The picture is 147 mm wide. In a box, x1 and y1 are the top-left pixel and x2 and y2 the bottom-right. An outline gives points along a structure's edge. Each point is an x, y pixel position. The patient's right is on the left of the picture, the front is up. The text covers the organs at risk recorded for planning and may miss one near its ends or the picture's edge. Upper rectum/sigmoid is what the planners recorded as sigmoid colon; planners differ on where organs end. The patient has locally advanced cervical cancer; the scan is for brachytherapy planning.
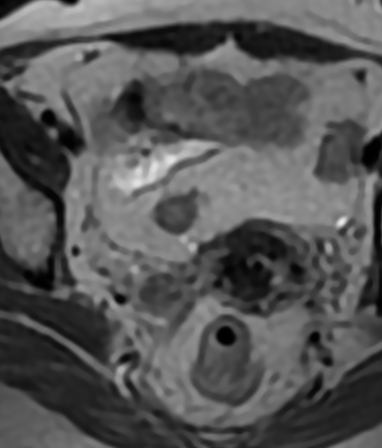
Pelvic MRI, axial T2 slice, magnified view.
The rectum is 2.7 x 3.4 cm in width and depth here.
[{"name": "rectum", "at": "outline 223,314 235,316 249,328 249,359 245,363 257,361 261,365 255,383 241,400 218,400 192,385 200,343 208,326"}]